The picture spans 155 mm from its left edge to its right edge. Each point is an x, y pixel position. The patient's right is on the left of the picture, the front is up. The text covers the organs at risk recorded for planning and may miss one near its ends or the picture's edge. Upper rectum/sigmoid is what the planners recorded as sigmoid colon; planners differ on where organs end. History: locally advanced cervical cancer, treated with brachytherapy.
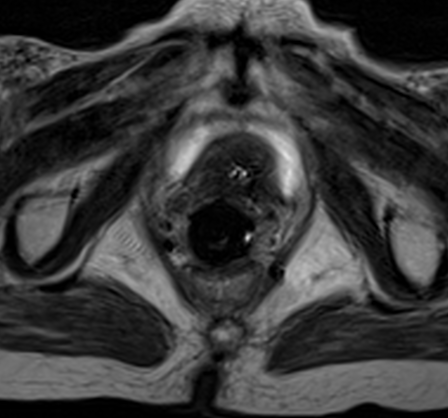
Pelvic MRI for brachytherapy planning, axial T2-weighted image, close-up.
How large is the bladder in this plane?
The bladder measures 52 x 33 mm (width x depth).
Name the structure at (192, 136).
Bladder.
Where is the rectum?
(237, 289).
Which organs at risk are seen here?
Organs at risk on this slice: the bladder and the rectum.
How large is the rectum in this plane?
The rectum is 34 x 16 mm in width and depth here.